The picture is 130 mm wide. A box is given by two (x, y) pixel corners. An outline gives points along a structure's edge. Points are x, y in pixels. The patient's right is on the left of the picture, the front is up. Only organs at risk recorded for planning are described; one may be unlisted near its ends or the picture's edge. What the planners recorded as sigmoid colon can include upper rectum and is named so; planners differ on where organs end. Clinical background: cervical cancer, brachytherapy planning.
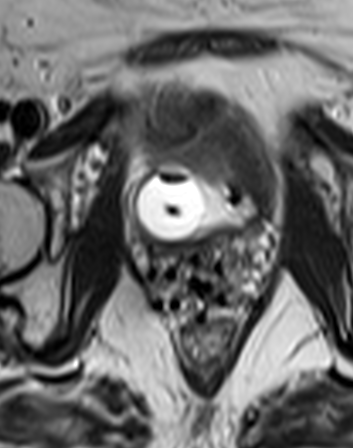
Brachytherapy planning MRI of the pelvis, axial T2-weighted image.
The bladder and the rectum lie 28 mm apart at their closest.
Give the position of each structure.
The bladder lies at box (133, 88)-(278, 247).
The rectum is seen at box (180, 316)-(237, 366).